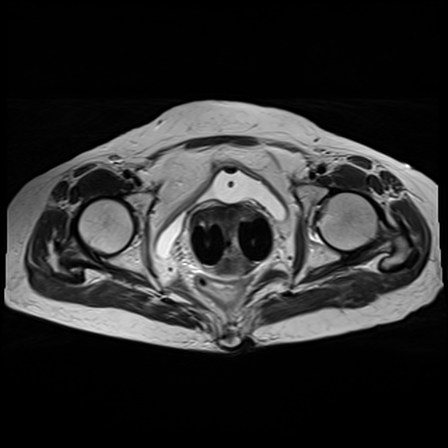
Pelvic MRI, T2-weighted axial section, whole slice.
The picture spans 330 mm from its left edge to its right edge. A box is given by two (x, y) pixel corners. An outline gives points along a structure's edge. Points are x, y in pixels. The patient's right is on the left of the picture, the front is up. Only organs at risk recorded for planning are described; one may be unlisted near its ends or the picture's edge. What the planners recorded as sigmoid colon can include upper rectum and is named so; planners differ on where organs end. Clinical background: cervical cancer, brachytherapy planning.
This image is taken near the widest part of the femoral heads. The rectum measures 42 x 26 mm (width x depth). A gap of 23 mm separates the bladder from the rectum on this image. On this section the femoral heads are 42 mm (right) and 44 mm (left) across.
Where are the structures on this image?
The bladder is seen at outline (227, 158) (237, 160) (255, 175) (268, 181) (282, 196) (287, 207) (286, 217) (277, 221) (251, 199) (200, 202) (191, 210) (172, 245) (172, 255) (168, 259) (157, 259) (153, 245) (161, 226) (186, 198) (212, 177) (212, 164).
The rectum is seen at outline (196, 275) (223, 282) (234, 280) (238, 282) (245, 277) (249, 277) (251, 280) (244, 286) (241, 293) (237, 297) (235, 303) (230, 308) (224, 308) (214, 298) (207, 296) (195, 284).
The right femoral head occupies outline (97, 200) (115, 200) (125, 206) (130, 214) (132, 235) (126, 247) (116, 252) (94, 249) (86, 245) (79, 234) (81, 213).
The left femoral head lies at outline (342, 193) (361, 198) (375, 216) (371, 235) (352, 249) (335, 247) (321, 235) (318, 228) (318, 220) (326, 205) (333, 196).